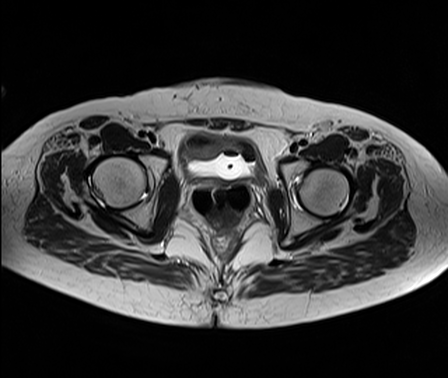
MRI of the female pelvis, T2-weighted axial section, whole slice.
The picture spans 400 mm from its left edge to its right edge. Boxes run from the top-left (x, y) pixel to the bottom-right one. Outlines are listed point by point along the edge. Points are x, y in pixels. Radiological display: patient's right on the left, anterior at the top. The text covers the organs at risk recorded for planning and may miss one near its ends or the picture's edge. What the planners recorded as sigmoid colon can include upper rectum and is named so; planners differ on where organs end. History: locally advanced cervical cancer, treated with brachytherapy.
Level: near the widest part of the femoral heads. Organs at risk on this image: the urinary bladder, the rectum and both femoral heads. The urinary bladder is 7.9 x 5.0 cm in width and depth on this image. A gap of 48 mm separates the urinary bladder from the rectum on this image.
The urinary bladder occupies outline 191,130 251,139 258,146 266,170 265,182 258,185 252,179 245,178 224,179 216,177 200,177 186,182 181,174 179,142.
Rectum: outline 230,233 234,233 237,235 237,240 228,254 224,258 220,258 212,247 210,238 217,234.
The right femoral head is seen at outline 109,157 128,158 136,163 146,174 143,192 122,207 114,207 105,203 93,182 97,168.
The left femoral head lies at outline 321,168 336,171 347,184 347,195 343,205 329,214 319,214 310,210 300,199 300,186 303,182.